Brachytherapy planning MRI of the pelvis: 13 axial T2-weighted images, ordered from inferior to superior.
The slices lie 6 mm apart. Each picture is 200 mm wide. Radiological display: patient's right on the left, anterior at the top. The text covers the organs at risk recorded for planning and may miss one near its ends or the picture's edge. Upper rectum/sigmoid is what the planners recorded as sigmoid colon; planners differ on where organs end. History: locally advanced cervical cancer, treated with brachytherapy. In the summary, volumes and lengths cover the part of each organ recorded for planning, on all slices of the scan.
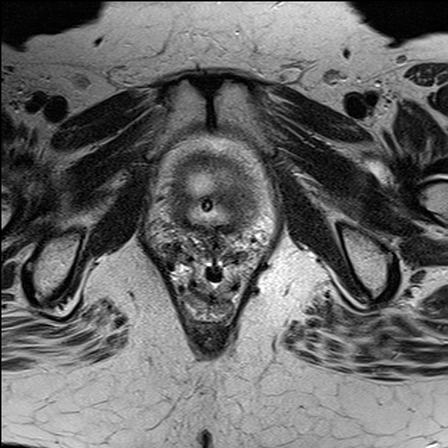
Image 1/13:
This image is taken about 2.5 cm caudal to the center of the femoral heads. Organs at risk on this slice: the bladder and the rectum.
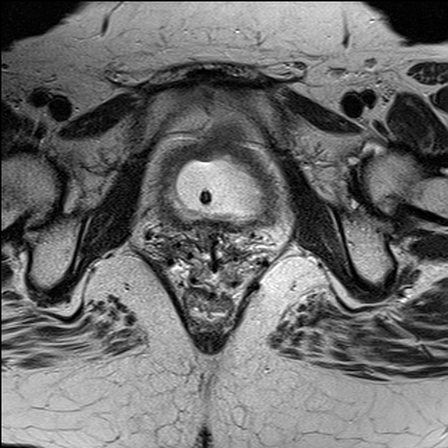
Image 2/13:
The slice passes about 2 cm caudal to the center of the femoral heads. Organs at risk on this slice: the bladder and the rectum.
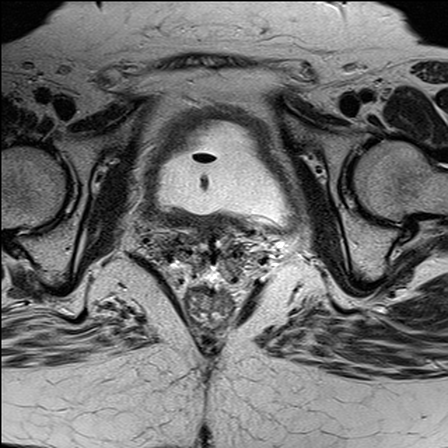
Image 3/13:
The slice passes about 1 cm caudal to the center of the femoral heads. This slice includes the bladder and the rectum.
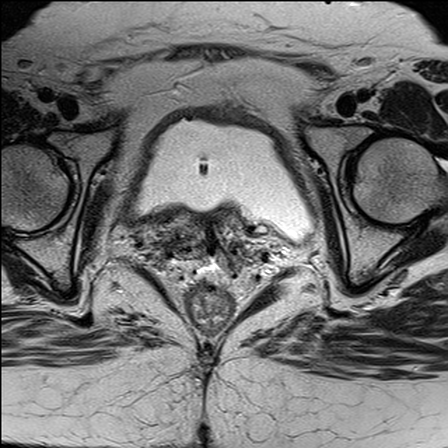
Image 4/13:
Level: about 0.5 cm caudal to the center of the femoral heads. This slice includes the bladder and the rectum. The bladder is 8.6 x 6.2 cm in width and depth on this image.
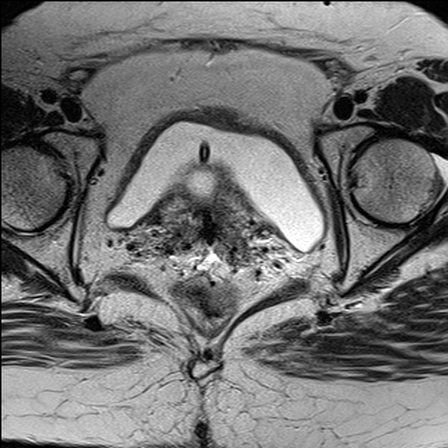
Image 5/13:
This image is taken near the widest part of the femoral heads. Organs at risk on this slice: the bladder, the rectum and both femoral heads. The bladder is 10.0 x 6.6 cm in width and depth on this image. The bladder and the rectum lie 30 mm apart at their closest.
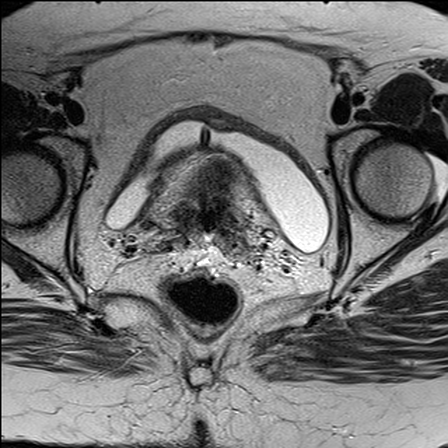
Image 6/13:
The slice passes about 0.5 cm above the center of the femoral heads. Organs at risk on this slice: the bladder, the rectum and both femoral heads. The bladder and the rectum lie 28 mm apart at their closest.
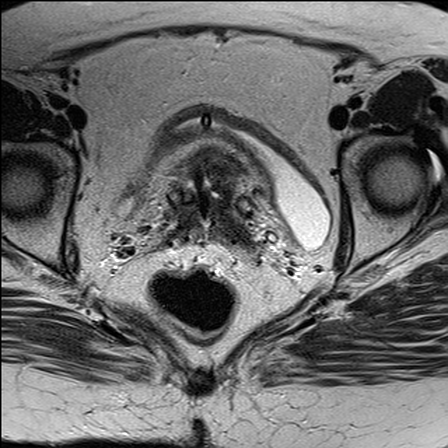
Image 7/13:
The slice passes about 1 cm above the center of the femoral heads. Organs at risk on this image: the bladder, the rectum and both femoral heads. A gap of 26 mm separates the bladder from the rectum on this image.
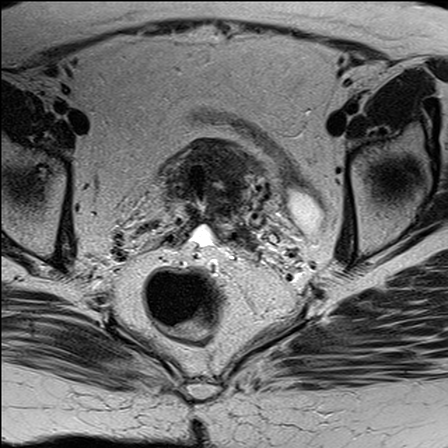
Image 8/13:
Level: about 2 cm cranial to the center of the femoral heads. This slice includes the bladder and the rectum.
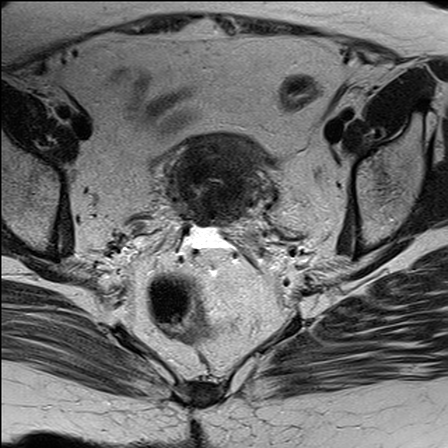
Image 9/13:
Level: about 2.5 cm above the center of the femoral heads. Organs at risk on this image: the rectum. The rectum measures 2.7 x 3.2 cm (width x depth).
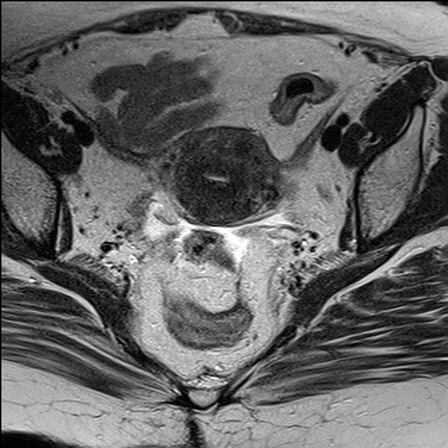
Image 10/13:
The slice passes about 3 cm cranial to the center of the femoral heads. Organs at risk on this image: the upper rectum/sigmoid colon. This slice cuts the upper rectum/sigmoid colon in two places.
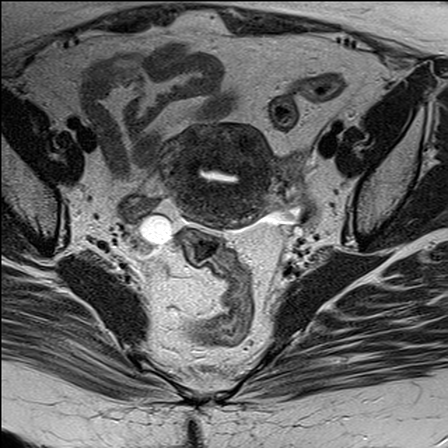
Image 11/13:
Level: about 3.5 cm cranial to the center of the femoral heads. Organs at risk on this slice: the upper rectum/sigmoid colon. The upper rectum/sigmoid colon lies across the midline.
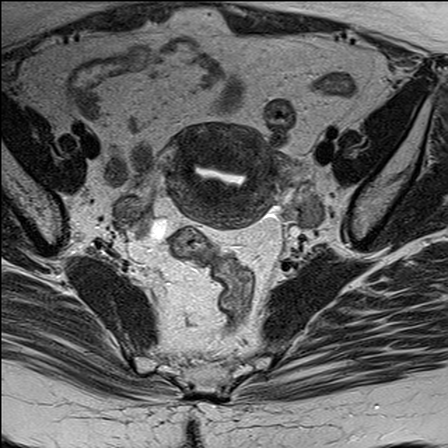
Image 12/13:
Level: about 4 cm above the center of the femoral heads. This slice includes the upper rectum/sigmoid colon. The upper rectum/sigmoid colon is seen across the midline.
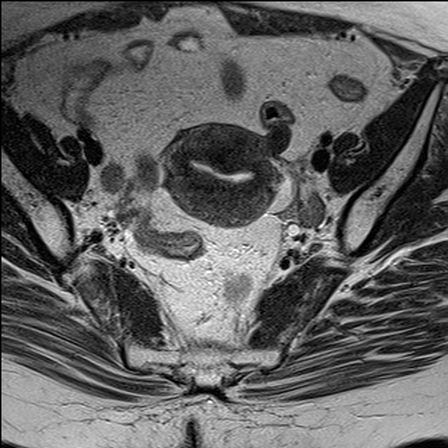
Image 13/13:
This image is taken about 5 cm cranial to the center of the femoral heads. Organs at risk on this slice: the upper rectum/sigmoid colon. The upper rectum/sigmoid colon is seen to the patient's right of the midline.
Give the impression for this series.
- Bladder, as recorded: about 108 mL, 4.8 cm tall.
- Rectum, recorded part: about 31 mL over 5.4 cm.
- The recorded part of the upper rectum/sigmoid colon is 2.4 cm tall, about 18 mL.
- The rectum is deepest on image 6 (34 mm front to back).
- The femoral heads are widest near image 5.